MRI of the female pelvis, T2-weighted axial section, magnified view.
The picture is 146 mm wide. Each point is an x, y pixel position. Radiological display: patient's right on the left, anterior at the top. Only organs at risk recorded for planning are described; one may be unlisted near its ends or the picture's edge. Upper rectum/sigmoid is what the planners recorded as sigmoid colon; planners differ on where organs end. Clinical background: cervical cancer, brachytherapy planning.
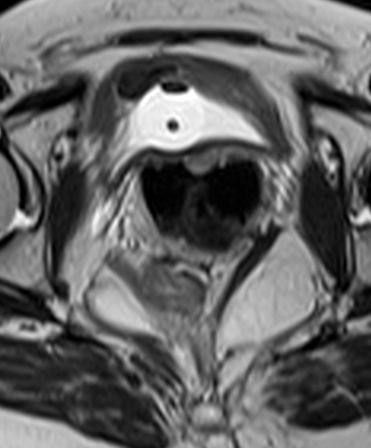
This slice includes the urinary bladder and the rectum. The urinary bladder is 80 x 58 mm in width and depth on this image. The rectum is 39 x 28 mm in width and depth here.
[{"name": "urinary bladder", "at": "(167, 103)"}, {"name": "rectum", "at": "(179, 287)"}]